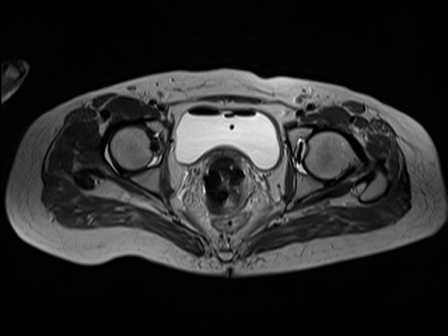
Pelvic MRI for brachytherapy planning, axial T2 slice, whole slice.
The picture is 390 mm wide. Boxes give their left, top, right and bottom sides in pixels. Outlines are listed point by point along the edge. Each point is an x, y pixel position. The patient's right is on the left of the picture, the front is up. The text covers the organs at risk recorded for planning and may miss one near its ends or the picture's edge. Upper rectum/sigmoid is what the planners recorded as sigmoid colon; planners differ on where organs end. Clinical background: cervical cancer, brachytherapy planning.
The slice passes near the center of the femoral heads. Organs at risk on this slice: the bladder, the rectum and both femoral heads. The bladder and the rectum lie 39 mm apart at their closest.
[{"name": "bladder", "at": "box left=174, top=106, right=282, bottom=168"}, {"name": "rectum", "at": "box left=213, top=210, right=248, bottom=231"}, {"name": "right femoral head", "at": "box left=112, top=126, right=152, bottom=170"}, {"name": "left femoral head", "at": "box left=304, top=132, right=357, bottom=177"}]